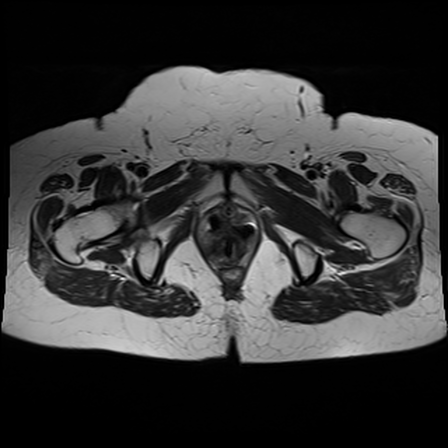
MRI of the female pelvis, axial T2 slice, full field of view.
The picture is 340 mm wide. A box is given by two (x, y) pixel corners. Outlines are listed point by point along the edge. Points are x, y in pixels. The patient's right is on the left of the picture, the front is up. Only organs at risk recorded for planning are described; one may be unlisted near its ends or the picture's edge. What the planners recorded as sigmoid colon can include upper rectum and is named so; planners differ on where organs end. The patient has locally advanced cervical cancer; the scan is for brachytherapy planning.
The slice passes about 2 cm caudal to the center of the femoral heads. This slice includes the rectum. The rectum is 1.9 x 1.2 cm in width and depth here.
The rectum lies at outline (233, 268) (241, 268) (244, 270) (242, 275) (235, 282) (230, 282) (220, 273) (223, 269) (231, 269).